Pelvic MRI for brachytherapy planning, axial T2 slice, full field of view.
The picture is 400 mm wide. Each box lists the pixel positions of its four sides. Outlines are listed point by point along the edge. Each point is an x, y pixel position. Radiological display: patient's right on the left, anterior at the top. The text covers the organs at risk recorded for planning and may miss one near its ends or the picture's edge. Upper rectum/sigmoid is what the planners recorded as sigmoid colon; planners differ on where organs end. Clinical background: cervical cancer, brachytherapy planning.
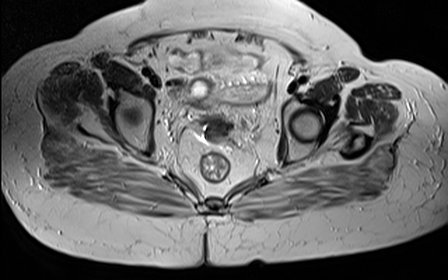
The slice passes about 1 cm cranial to the center of the femoral heads. Organs at risk on this slice: the bladder, the rectum and the left femoral head. The bladder is 4.2 x 2.4 cm in width and depth on this image. The rectum measures 2.6 x 2.8 cm (width x depth). A gap of 47 mm separates the bladder from the rectum on this image.
The bladder occupies box left=167, top=77, right=213, bottom=103.
The rectum is seen at box left=200, top=153, right=229, bottom=182.
The left femoral head is seen at box left=294, top=112, right=318, bottom=139.